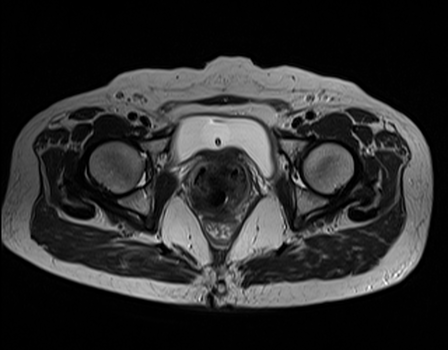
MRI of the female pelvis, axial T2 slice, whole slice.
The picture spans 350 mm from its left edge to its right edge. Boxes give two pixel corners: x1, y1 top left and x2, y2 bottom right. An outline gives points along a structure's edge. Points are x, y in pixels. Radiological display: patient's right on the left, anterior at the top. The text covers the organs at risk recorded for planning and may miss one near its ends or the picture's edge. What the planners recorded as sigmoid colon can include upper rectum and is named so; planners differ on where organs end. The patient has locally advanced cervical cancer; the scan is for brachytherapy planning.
This image is taken near the center of the femoral heads. Organs at risk on this image: the bladder, the rectum and both femoral heads. A gap of 42 mm separates the bladder from the rectum on this image. In this plane the right femoral head is 4.5 cm across and the left 4.5 cm.
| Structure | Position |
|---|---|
| bladder | box x1=172 y1=112 x2=273 y2=177 |
| rectum | box x1=203 y1=216 x2=236 y2=241 |
| right femoral head | box x1=90 y1=140 x2=145 y2=191 |
| left femoral head | box x1=302 y1=143 x2=353 y2=195 |